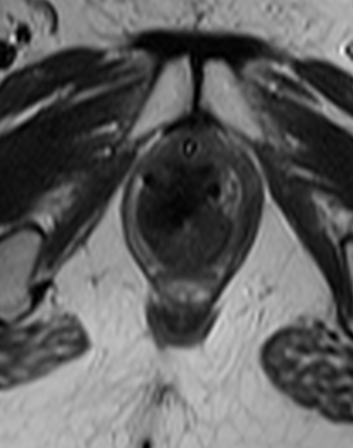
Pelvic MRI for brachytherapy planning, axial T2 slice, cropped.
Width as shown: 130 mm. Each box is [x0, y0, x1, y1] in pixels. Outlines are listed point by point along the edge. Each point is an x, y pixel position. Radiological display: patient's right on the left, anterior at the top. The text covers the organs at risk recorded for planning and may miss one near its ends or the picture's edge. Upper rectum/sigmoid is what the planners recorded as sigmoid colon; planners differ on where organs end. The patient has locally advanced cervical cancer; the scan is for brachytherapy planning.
Organs at risk on this slice: the rectum. The rectum is 25 x 11 mm in width and depth here.
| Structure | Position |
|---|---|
| rectum | box [153, 275, 220, 305] |